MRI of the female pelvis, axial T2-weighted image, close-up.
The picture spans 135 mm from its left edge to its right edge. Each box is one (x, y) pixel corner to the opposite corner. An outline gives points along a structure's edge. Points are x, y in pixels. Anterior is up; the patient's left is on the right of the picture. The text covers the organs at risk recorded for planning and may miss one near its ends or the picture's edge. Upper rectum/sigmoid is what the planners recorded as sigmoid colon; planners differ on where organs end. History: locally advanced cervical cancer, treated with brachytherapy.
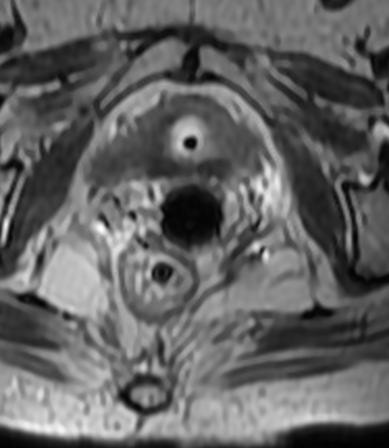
Organs at risk on this slice: the urinary bladder and the rectum. The urinary bladder measures 6.0 x 2.9 cm (width x depth). The rectum is 2.8 x 3.0 cm in width and depth here. The urinary bladder and the rectum lie 21 mm apart at their closest.
The urinary bladder is seen at box (85, 98) to (257, 180).
The rectum lies at box (117, 235) to (197, 322).